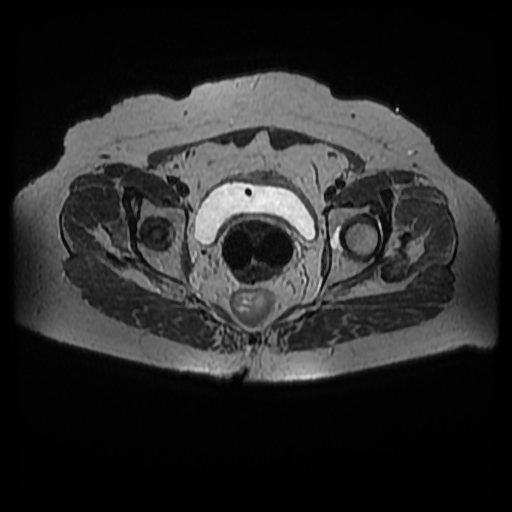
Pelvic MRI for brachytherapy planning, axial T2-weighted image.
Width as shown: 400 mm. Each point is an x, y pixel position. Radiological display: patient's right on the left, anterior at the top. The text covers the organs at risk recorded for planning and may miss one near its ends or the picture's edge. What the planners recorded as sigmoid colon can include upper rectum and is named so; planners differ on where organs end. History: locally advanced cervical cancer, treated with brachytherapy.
The slice passes about 1 cm cranial to the center of the femoral heads. Organs at risk on this slice: the urinary bladder, the rectum and the left femoral head. The urinary bladder measures 98 x 58 mm (width x depth).
Urinary bladder: (242, 194).
Rectum: (261, 300).
Left femoral head: (362, 238).